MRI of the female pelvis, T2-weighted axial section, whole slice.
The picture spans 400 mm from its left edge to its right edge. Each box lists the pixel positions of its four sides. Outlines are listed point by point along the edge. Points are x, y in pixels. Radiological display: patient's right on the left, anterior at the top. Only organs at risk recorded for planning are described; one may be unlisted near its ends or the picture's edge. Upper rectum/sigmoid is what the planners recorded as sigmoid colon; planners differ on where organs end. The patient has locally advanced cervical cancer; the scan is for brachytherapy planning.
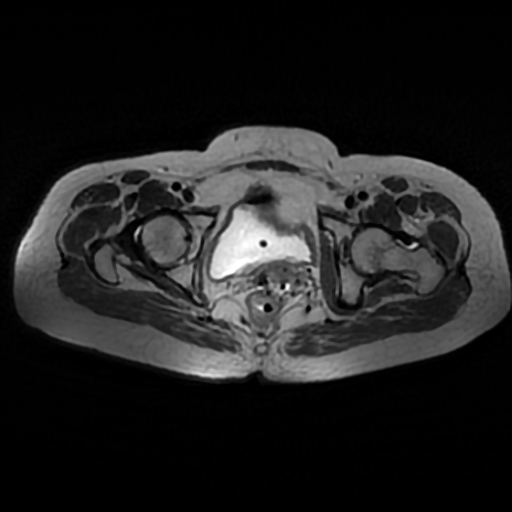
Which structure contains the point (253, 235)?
Urinary bladder.
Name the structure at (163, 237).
Right femoral head.
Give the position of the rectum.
Outline (253, 290) (271, 291) (281, 298) (279, 308) (264, 326) (257, 325) (248, 310) (247, 298).
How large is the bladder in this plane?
The urinary bladder is 8.8 x 7.9 cm in width and depth on this image.
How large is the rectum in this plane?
The rectum measures 2.7 x 2.9 cm (width x depth).
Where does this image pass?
The slice passes about 1 cm below the center of the femoral heads.